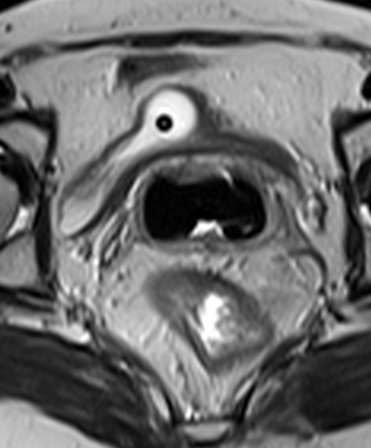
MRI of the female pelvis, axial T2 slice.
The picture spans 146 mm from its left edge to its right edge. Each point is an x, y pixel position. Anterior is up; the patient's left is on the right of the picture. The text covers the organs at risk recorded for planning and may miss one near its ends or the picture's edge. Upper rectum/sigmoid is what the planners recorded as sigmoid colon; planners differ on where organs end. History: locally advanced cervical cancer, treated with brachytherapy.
Organs at risk on this slice: the urinary bladder and the rectum. The rectum is 50 x 41 mm in width and depth here. The urinary bladder and the rectum lie 31 mm apart at their closest.
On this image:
- Urinary bladder: (176, 119)
- Rectum: (224, 322)